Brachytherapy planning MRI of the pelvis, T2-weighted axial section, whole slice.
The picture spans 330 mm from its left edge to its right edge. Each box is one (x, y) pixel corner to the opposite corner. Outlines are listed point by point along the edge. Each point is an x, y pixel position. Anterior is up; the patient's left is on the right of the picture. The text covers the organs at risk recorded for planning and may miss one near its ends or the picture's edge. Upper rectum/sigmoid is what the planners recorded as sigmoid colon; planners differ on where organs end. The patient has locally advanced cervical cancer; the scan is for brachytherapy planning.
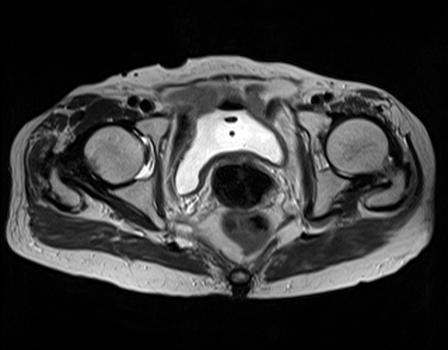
The slice passes near the widest part of the femoral heads. Organs at risk on this image: the bladder and the rectum. The bladder measures 86 x 73 mm (width x depth). The bladder and the rectum lie 29 mm apart at their closest.
Bladder: outline 224,97 238,97 251,114 279,133 287,144 289,153 282,163 272,163 251,150 219,151 202,167 195,188 182,195 174,188 174,174 184,153 195,140 196,118 205,111 216,108.
The rectum is seen at box (223, 210) to (269, 254).